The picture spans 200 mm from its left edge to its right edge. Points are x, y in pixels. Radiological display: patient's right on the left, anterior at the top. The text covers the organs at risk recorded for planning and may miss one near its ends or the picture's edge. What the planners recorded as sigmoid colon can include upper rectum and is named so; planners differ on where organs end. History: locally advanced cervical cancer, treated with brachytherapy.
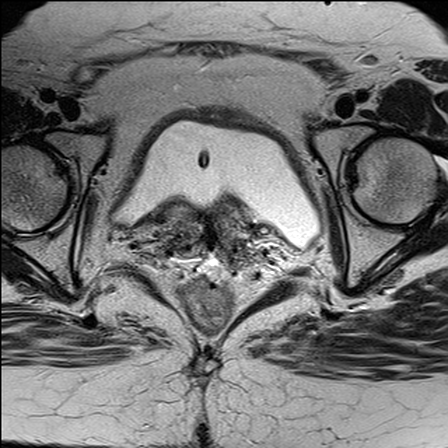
Pelvic MRI for brachytherapy planning, axial T2-weighted image.
The slice passes near the widest part of the femoral heads. The urinary bladder measures 96 x 65 mm (width x depth). The rectum measures 24 x 23 mm (width x depth). The urinary bladder and the rectum lie 31 mm apart at their closest.
Urinary bladder: (245, 160).
The rectum lies at (209, 305).